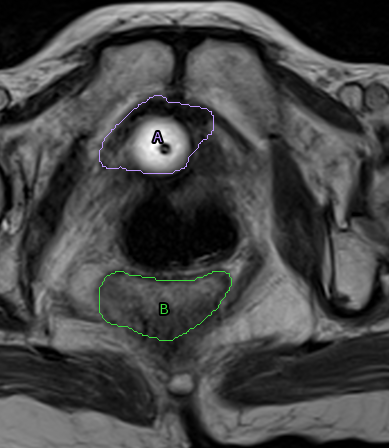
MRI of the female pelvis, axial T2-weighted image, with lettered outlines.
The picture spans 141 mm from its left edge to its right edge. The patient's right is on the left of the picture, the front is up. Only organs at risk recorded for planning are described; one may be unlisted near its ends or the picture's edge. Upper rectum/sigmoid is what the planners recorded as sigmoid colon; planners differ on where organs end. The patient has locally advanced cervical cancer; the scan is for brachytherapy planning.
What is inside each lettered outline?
A: urinary bladder
B: rectum
The urinary bladder measures 42 x 29 mm (width x depth).